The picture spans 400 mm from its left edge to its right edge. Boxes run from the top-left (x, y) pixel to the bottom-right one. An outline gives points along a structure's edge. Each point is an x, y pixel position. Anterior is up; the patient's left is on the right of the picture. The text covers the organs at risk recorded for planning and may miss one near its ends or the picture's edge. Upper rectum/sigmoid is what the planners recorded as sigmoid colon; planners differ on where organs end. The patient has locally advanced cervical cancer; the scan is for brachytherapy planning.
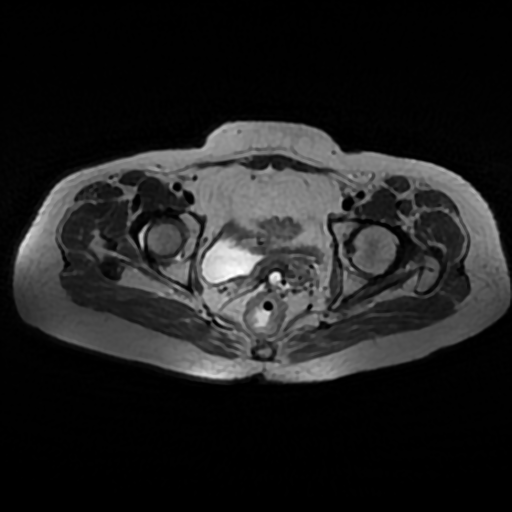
MRI of the female pelvis, axial T2-weighted image, full field of view.
This image is taken near the widest part of the femoral heads. The bladder measures 54 x 50 mm (width x depth). The rectum measures 33 x 33 mm (width x depth). The bladder and the rectum lie 17 mm apart at their closest.
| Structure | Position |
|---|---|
| bladder | outline 229,221 266,236 268,244 265,256 245,276 219,284 209,283 200,273 200,259 |
| rectum | outline 259,293 275,295 285,304 278,327 271,334 254,333 244,321 245,305 |
| right femoral head | outline 161,222 172,223 180,231 180,243 174,251 167,255 159,255 147,247 150,231 |
| left femoral head | outline 369,224 388,230 398,239 397,253 381,273 363,270 351,261 355,236 |